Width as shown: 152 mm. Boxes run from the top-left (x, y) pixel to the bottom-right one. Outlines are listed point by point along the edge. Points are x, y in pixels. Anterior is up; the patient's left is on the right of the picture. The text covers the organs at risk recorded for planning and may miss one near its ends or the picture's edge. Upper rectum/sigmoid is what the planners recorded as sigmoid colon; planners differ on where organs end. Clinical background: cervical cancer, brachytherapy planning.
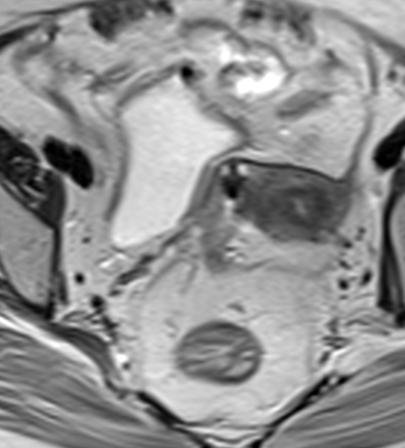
MRI of the female pelvis, T2-weighted axial section, magnified view.
This slice includes the bladder and the rectum. The rectum measures 3.1 x 2.3 cm (width x depth).
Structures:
- Bladder: box (108, 67) to (246, 246)
- Rectum: box (180, 323) to (261, 383)